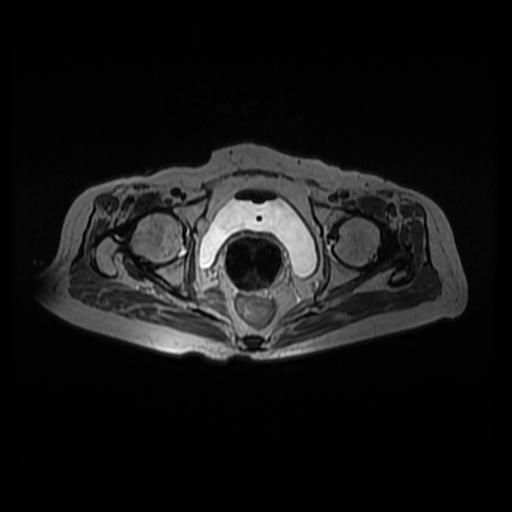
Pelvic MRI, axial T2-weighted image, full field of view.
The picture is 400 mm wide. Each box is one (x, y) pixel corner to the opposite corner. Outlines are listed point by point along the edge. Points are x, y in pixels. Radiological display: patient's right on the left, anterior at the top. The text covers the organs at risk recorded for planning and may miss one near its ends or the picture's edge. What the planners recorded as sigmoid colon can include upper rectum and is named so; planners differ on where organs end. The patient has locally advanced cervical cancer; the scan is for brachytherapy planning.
This image is taken near the center of the femoral heads. The bladder is 9.5 x 7.2 cm in width and depth on this image. The rectum measures 3.1 x 2.7 cm (width x depth).
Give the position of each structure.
The bladder is seen at outline 251,188 288,200 308,224 320,257 315,274 300,278 294,272 291,255 281,241 274,234 264,231 244,231 234,235 217,250 208,268 200,267 200,237 213,215 240,190.
The rectum is seen at box (236, 294) to (275, 327).
The right femoral head lies at box (132, 213) to (182, 264).
The left femoral head occupies box (334, 219) to (378, 264).